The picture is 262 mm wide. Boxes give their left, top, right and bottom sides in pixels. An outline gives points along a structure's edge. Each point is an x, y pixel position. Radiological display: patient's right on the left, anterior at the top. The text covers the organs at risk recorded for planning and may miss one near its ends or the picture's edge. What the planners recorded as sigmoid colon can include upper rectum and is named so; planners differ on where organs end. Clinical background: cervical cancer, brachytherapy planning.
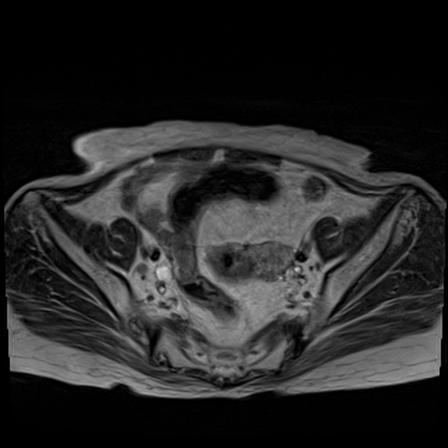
Brachytherapy planning MRI of the pelvis, axial T2 slice.
Level: about 5 cm cranial to the center of the femoral heads. The upper rectum/sigmoid colon lies across the midline.
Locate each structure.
The upper rectum/sigmoid colon lies at outline (228, 164) (268, 177) (279, 184) (280, 193) (272, 202) (221, 202) (207, 214) (199, 249) (200, 266) (233, 301) (230, 314) (217, 315) (178, 287) (171, 269) (171, 247) (143, 224) (139, 214) (147, 209) (168, 226) (171, 203) (179, 189) (195, 177).